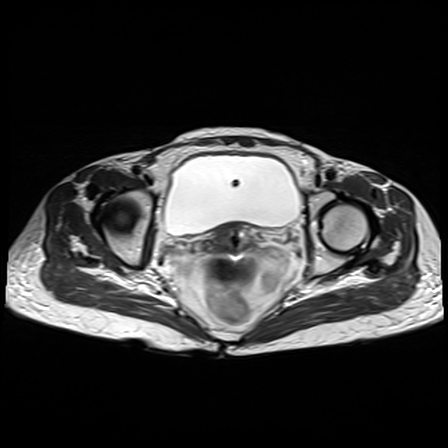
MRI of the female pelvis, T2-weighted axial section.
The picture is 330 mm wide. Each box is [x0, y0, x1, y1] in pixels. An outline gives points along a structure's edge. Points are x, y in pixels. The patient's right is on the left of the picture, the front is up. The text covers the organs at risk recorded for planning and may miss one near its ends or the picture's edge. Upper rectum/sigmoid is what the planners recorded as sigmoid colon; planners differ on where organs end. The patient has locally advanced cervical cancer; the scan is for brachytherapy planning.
This image is taken about 1 cm cranial to the center of the femoral heads. This slice includes the urinary bladder, the upper rectum/sigmoid and both femoral heads. The urinary bladder measures 10.0 x 6.4 cm (width x depth). The upper rectum/sigmoid lies across the midline.
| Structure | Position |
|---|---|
| urinary bladder | box [165, 150, 300, 236] |
| upper rectum/sigmoid | box [203, 255, 257, 322] |
| right femoral head | box [104, 200, 140, 230] |
| left femoral head | box [321, 199, 366, 248] |